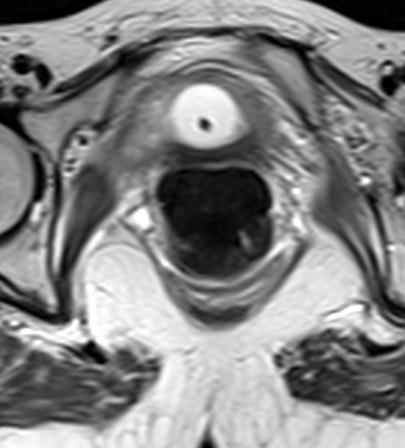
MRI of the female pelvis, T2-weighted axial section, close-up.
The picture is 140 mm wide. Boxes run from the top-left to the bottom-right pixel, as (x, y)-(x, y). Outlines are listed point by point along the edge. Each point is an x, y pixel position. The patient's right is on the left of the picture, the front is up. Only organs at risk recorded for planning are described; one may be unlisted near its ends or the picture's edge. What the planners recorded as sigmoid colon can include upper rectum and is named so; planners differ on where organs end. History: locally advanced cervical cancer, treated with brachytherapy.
This slice includes the bladder and the rectum. The bladder measures 5.6 x 3.3 cm (width x depth). The rectum is 4.2 x 2.6 cm in width and depth here. A gap of 33 mm separates the bladder from the rectum on this image.
On this image:
- Bladder: box (110, 69)-(271, 163)
- Rectum: outline (275, 252) (281, 252) (287, 258) (284, 273) (270, 290) (267, 299) (252, 314) (222, 323) (207, 323) (174, 302) (177, 293) (168, 284) (174, 275) (180, 275) (207, 293) (213, 293) (225, 284) (246, 284) (252, 281) (264, 273) (270, 258)